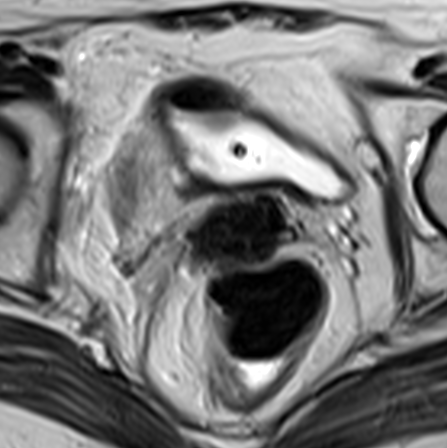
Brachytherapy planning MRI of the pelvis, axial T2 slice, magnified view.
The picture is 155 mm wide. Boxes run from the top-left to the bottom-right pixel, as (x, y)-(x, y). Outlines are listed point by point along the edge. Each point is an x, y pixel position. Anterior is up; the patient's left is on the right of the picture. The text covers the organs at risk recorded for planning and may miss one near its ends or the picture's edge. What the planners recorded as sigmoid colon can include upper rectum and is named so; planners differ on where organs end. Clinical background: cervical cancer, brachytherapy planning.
The urinary bladder measures 7.0 x 4.3 cm (width x depth).
The urinary bladder occupies box (154, 77)-(356, 202).
The rectum occupies box (206, 257)-(331, 411).